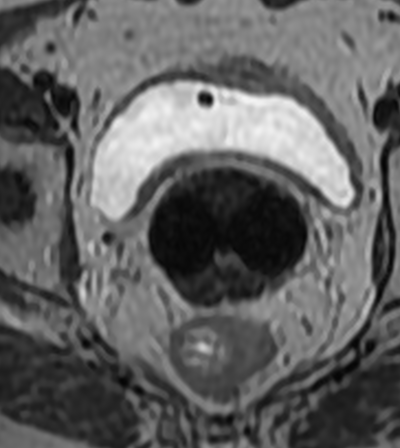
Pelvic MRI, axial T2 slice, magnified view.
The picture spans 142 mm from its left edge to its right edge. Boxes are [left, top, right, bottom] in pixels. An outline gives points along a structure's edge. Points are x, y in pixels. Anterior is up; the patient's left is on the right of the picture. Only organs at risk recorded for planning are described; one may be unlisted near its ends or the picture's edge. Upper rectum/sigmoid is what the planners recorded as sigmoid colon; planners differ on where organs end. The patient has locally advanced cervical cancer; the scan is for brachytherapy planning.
Organs at risk on this slice: the bladder and the rectum.
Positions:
- Bladder: outline 227,58 282,67 348,130 363,159 357,198 332,205 293,172 264,159 203,159 176,172 128,220 102,218 88,205 88,174 113,106 143,78
- Rectum: outline 194,319 249,319 264,326 273,335 271,363 229,398 207,398 183,379 172,357 174,335